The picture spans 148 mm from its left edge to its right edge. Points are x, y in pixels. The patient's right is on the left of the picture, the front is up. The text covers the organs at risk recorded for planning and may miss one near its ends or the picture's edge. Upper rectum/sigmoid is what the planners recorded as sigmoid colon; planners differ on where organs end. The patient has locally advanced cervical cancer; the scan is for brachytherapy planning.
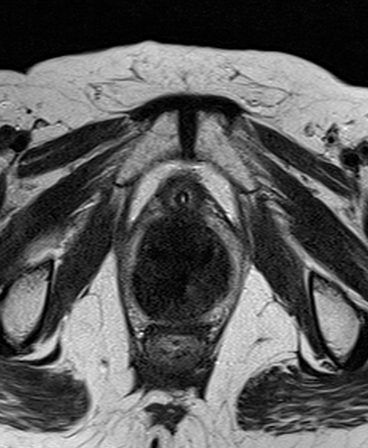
Pelvic MRI for brachytherapy planning, T2-weighted axial section, magnified view.
The rectum measures 2.8 x 1.9 cm (width x depth).
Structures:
- Rectum: (171, 350)